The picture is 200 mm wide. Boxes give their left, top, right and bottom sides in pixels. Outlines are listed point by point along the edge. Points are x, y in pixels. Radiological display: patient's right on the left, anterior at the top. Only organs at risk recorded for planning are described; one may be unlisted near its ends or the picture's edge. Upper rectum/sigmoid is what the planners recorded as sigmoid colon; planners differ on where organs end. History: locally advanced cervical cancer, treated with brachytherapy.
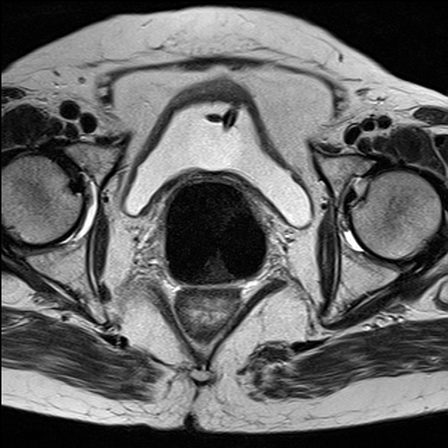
MRI of the female pelvis, axial T2 slice, whole slice.
Level: near the widest part of the femoral heads. Organs at risk on this slice: the bladder and the rectum. The bladder is 87 x 68 mm in width and depth on this image. A gap of 36 mm separates the bladder from the rectum on this image.
The bladder occupies outline (217, 77) (230, 79) (251, 97) (265, 133) (308, 185) (314, 212) (307, 226) (293, 224) (262, 191) (238, 175) (205, 170) (175, 175) (142, 214) (129, 216) (123, 210) (121, 200) (132, 168) (160, 114) (179, 91).
The rectum occupies box left=175, top=287, right=244, bottom=341.